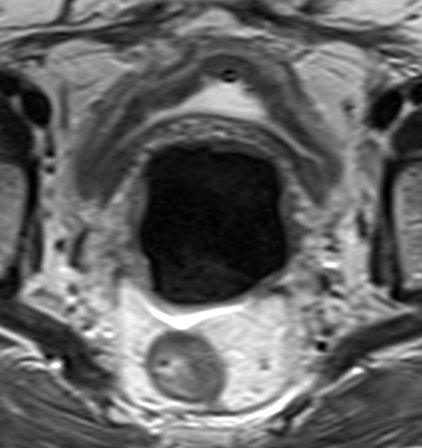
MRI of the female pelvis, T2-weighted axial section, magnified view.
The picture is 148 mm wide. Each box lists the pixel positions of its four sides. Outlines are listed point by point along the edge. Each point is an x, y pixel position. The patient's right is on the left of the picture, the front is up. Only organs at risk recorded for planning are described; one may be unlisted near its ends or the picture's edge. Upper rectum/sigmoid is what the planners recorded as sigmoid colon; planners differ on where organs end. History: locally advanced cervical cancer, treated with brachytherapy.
Organs at risk on this image: the urinary bladder and the rectum.
Positions:
- Urinary bladder: outline (221, 42) (248, 45) (292, 74) (298, 121) (336, 163) (327, 195) (309, 195) (298, 157) (283, 139) (224, 113) (165, 121) (133, 148) (107, 192) (86, 192) (80, 168) (113, 83) (130, 71) (168, 71)
- Rectum: outline (171, 333) (198, 333) (210, 339) (221, 359) (224, 380) (210, 401) (192, 403) (157, 383) (151, 371) (151, 351)